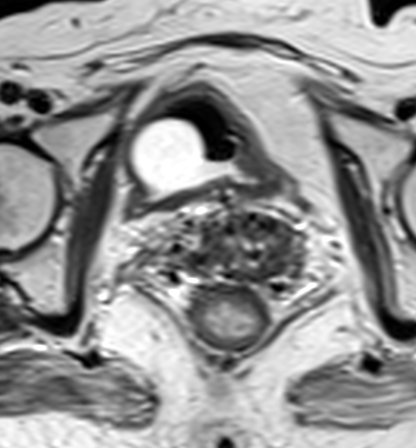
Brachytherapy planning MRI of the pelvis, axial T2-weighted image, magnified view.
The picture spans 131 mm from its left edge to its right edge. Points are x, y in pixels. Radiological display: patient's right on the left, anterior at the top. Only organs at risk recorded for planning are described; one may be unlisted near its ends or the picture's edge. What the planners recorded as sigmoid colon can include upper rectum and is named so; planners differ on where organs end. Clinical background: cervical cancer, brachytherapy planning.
This slice includes the bladder and the rectum. The bladder measures 51 x 44 mm (width x depth). The bladder and the rectum lie 28 mm apart at their closest.
[{"name": "bladder", "at": "(191, 140)"}, {"name": "rectum", "at": "(232, 318)"}]